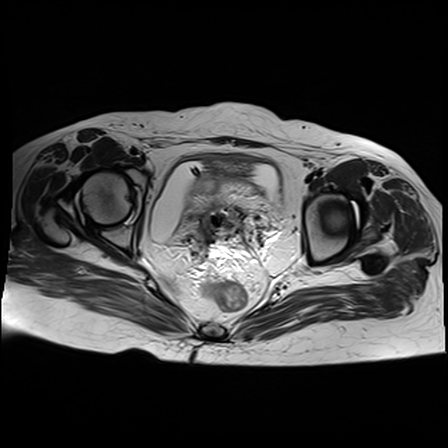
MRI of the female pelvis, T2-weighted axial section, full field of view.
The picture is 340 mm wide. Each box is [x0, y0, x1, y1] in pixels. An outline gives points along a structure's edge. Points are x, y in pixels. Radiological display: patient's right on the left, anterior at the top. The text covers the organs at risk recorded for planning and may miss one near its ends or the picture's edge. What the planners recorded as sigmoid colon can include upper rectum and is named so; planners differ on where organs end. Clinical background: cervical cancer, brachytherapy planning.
This image is taken near the center of the femoral heads. The urinary bladder is 103 x 70 mm in width and depth on this image. The rectum measures 35 x 26 mm (width x depth). The urinary bladder and the rectum lie 42 mm apart at their closest.
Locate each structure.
The urinary bladder lies at outline 200,153 249,153 273,161 283,179 282,202 273,205 252,182 241,178 223,174 202,175 184,203 174,233 164,242 157,244 149,235 149,224 151,203 161,186 163,177 182,156.
The rectum occupies box [200, 277, 245, 310].
The right femoral head is seen at box [83, 172, 129, 224].
Left femoral head: box [325, 207, 346, 233].